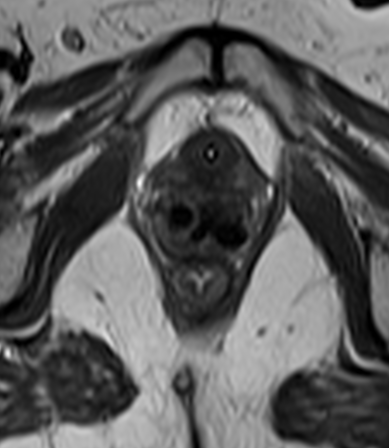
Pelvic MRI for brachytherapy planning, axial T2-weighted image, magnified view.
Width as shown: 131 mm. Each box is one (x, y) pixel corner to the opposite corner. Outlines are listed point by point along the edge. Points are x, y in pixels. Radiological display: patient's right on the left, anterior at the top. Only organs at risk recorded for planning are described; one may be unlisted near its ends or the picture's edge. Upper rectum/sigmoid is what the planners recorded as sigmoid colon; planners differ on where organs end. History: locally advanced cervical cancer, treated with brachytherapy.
This slice includes the rectum. The rectum measures 16 x 12 mm (width x depth).
[{"name": "rectum", "at": "outline 180,262 211,262 218,266 221,269 218,287 207,293 194,293 177,273"}]